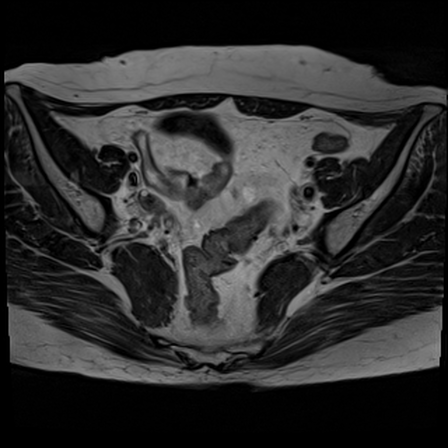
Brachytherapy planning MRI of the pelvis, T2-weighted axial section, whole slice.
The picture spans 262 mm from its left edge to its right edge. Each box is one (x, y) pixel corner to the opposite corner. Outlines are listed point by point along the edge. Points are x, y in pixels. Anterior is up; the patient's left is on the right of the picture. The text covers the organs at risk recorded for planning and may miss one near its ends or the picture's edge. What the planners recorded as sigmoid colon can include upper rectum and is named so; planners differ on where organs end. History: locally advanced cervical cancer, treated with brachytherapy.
This image is taken about 6 cm cranial to the center of the femoral heads. Organs at risk on this image: the upper rectum/sigmoid colon. The upper rectum/sigmoid colon is seen across the midline.
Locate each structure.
The upper rectum/sigmoid colon lies at outline 265,198 273,206 262,233 237,263 216,277 221,305 219,324 195,325 186,311 182,247 198,242 203,228 217,227 242,205.